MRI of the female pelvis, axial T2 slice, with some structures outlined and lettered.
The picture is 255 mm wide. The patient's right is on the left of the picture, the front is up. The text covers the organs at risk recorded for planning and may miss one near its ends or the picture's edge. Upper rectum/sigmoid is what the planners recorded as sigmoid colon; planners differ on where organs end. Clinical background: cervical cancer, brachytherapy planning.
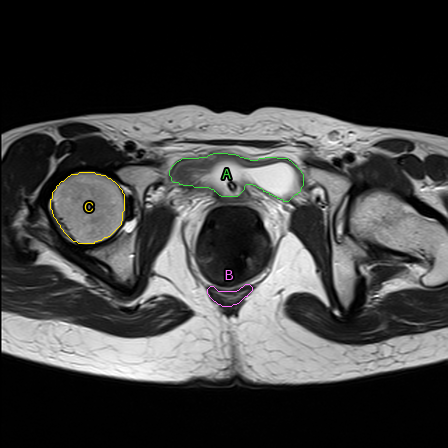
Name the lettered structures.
A: urinary bladder
B: rectum
C: right femoral head
The slice passes about 1 cm caudal to the center of the femoral heads.